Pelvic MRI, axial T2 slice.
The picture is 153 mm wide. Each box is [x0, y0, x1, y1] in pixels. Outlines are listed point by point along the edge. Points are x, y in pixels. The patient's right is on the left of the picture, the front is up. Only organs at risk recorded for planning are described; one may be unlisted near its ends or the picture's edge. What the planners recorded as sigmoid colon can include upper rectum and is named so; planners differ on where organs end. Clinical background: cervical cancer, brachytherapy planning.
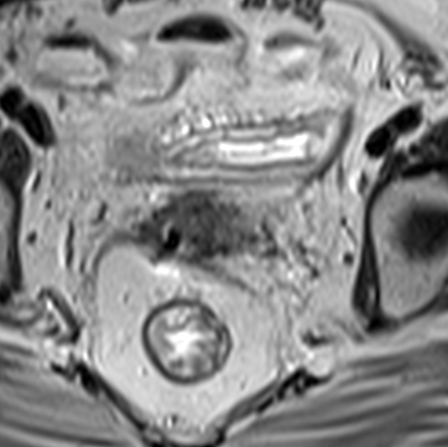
The rectum measures 2.9 x 2.9 cm (width x depth).
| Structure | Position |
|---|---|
| rectum | outline 180,300 209,311 228,337 228,355 220,370 206,381 173,381 165,377 147,348 147,322 151,315 158,308 |